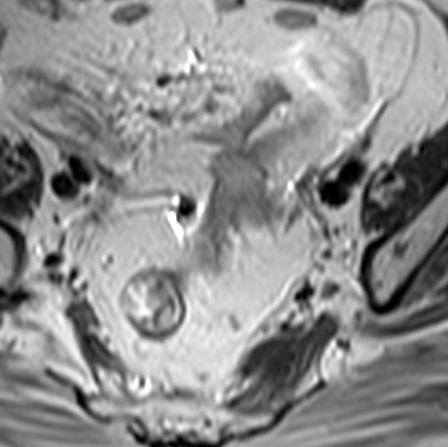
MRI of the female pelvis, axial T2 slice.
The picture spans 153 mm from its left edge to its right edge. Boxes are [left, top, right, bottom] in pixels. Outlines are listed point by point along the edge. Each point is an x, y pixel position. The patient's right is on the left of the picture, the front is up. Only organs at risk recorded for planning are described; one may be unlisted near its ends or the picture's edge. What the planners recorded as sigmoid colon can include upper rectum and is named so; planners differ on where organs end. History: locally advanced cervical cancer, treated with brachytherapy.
This slice cuts the upper rectum/sigmoid in two places.
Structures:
- Upper rectum/sigmoid (part 1): outline 144,271 169,275 184,297 180,319 165,337 144,333 122,308 125,282
- Upper rectum/sigmoid (part 2): outline 264,82 271,82 282,96 268,111 257,133 242,144 268,176 264,206 249,228 228,235 217,264 206,271 198,264 198,242 217,213 217,169 224,158 220,136 246,114